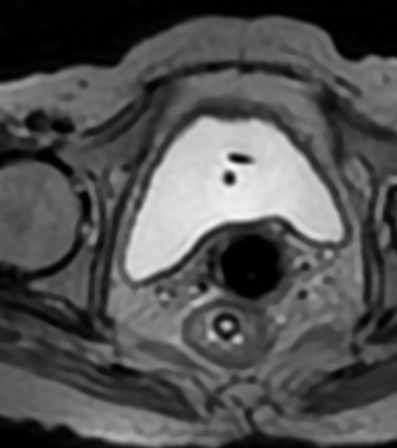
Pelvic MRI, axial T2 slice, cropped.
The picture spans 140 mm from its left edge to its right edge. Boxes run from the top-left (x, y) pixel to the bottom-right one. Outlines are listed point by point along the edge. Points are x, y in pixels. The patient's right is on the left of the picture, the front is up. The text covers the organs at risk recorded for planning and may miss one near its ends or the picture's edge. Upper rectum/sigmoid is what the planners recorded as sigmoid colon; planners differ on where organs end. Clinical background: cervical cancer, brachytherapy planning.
The rectum is 33 x 22 mm in width and depth here. The bladder and the rectum lie 18 mm apart at their closest.
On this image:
- Bladder: box (124, 101) to (348, 283)
- Rectum: box (185, 302) to (278, 364)